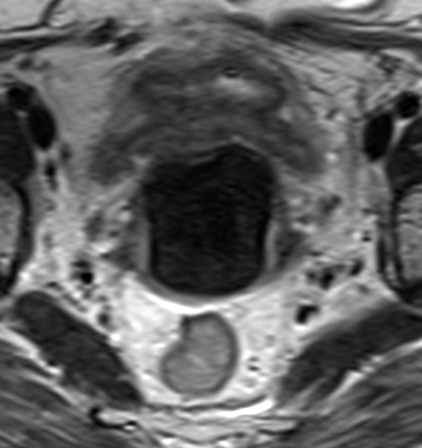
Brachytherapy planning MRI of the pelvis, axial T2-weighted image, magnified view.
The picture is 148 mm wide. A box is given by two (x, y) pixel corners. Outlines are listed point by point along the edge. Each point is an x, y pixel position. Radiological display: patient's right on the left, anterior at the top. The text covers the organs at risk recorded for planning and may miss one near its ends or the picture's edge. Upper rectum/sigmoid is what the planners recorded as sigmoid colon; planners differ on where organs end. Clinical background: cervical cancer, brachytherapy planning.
This slice includes the bladder and the rectum. The rectum measures 27 x 28 mm (width x depth).
Bladder: outline (233, 51) (257, 54) (274, 74) (283, 104) (271, 118) (318, 145) (318, 163) (307, 165) (248, 136) (215, 136) (145, 151) (118, 177) (98, 174) (95, 148) (110, 118) (110, 92) (124, 69) (151, 54) (177, 54) (198, 66).
The rectum occupies outline (192, 315) (221, 318) (236, 345) (236, 356) (227, 377) (221, 386) (210, 392) (183, 392) (171, 386) (163, 374) (163, 362) (186, 339) (183, 324).